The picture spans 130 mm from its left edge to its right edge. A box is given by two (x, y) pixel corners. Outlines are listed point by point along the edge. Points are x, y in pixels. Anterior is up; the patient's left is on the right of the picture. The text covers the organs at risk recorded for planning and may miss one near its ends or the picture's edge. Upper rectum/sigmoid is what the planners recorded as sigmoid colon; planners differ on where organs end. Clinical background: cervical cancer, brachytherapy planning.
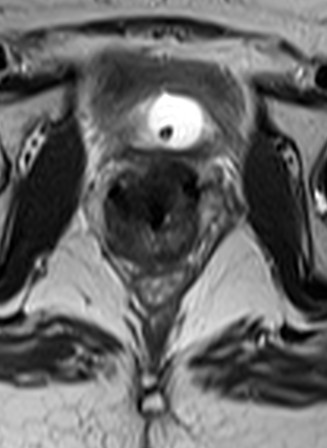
Pelvic MRI for brachytherapy planning, T2-weighted axial section.
The bladder measures 60 x 41 mm (width x depth). The rectum is 22 x 16 mm in width and depth here. A gap of 45 mm separates the bladder from the rectum on this image.
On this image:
- Bladder: outline (108, 51) (225, 70) (240, 89) (234, 133) (212, 152) (133, 152) (118, 146) (92, 118) (92, 77)
- Rectum: outline (171, 266) (184, 266) (190, 275) (187, 281) (162, 303) (155, 303) (136, 291) (136, 281) (143, 275) (159, 269) (168, 269)